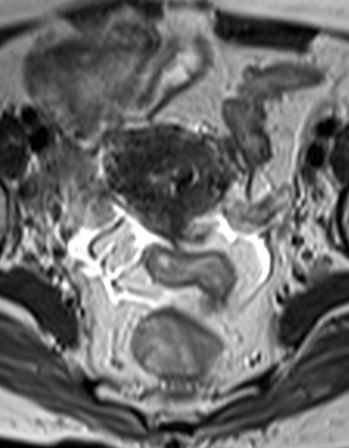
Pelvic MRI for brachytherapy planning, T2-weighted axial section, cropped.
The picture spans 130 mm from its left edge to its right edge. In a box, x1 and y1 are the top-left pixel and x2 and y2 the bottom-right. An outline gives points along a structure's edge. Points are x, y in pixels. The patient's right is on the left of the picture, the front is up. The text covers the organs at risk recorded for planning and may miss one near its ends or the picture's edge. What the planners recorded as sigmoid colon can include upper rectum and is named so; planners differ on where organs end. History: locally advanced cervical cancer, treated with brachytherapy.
The upper rectum/sigmoid is seen across the midline.
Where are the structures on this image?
Rectum: outline 166,308 187,315 218,343 215,355 190,377 159,377 144,371 131,358 135,330 153,312.
The upper rectum/sigmoid lies at outline 150,249 169,249 172,253 209,253 218,249 234,268 231,284 221,296 209,296 197,284 166,287 147,274 144,256.